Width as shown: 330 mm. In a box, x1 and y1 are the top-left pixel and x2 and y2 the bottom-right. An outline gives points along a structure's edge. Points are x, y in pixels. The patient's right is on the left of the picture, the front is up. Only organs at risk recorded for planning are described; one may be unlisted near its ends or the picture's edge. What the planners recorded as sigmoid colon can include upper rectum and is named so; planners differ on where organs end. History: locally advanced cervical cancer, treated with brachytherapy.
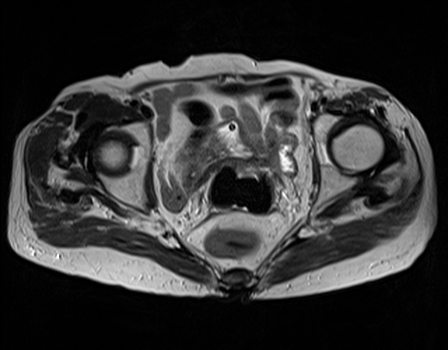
Pelvic MRI, axial T2 slice, whole slice.
Level: about 1 cm cranial to the center of the femoral heads. The urinary bladder measures 3.1 x 4.0 cm (width x depth). The rectum measures 4.2 x 2.3 cm (width x depth).
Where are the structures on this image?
Urinary bladder: box x1=213 y1=106 x2=254 y2=160.
The rectum is seen at box x1=204 y1=227 x2=261 y2=257.
The right femoral head occupies box x1=101 y1=141 x2=124 y2=168.
The left femoral head occupies box x1=332 y1=125 x2=381 y2=168.